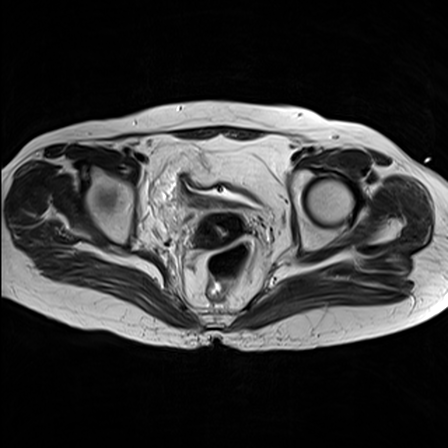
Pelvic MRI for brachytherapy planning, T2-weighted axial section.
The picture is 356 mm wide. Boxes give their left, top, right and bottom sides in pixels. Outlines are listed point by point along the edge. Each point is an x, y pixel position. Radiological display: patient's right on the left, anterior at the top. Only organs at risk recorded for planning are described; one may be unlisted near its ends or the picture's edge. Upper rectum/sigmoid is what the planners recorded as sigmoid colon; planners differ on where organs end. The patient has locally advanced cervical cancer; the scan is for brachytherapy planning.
This image is taken about 1 cm above the center of the femoral heads. The urinary bladder is 69 x 31 mm in width and depth on this image. The rectum measures 41 x 49 mm (width x depth). A gap of 25 mm separates the urinary bladder from the rectum on this image.
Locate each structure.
Urinary bladder: outline (182, 172) (188, 172) (195, 182) (205, 186) (212, 186) (216, 181) (220, 181) (242, 188) (251, 192) (265, 207) (259, 210) (244, 206) (195, 206) (179, 191) (179, 175).
The rectum occupies outline (245, 241) (251, 241) (255, 245) (254, 256) (247, 273) (221, 300) (210, 301) (205, 291) (205, 265) (207, 259) (220, 251) (235, 247).
Left femoral head: outline (325, 178) (342, 182) (352, 199) (352, 206) (346, 214) (333, 223) (318, 221) (308, 209) (308, 192) (311, 186) (317, 181) (321, 182).